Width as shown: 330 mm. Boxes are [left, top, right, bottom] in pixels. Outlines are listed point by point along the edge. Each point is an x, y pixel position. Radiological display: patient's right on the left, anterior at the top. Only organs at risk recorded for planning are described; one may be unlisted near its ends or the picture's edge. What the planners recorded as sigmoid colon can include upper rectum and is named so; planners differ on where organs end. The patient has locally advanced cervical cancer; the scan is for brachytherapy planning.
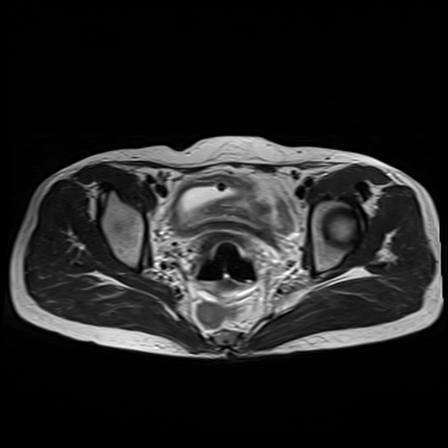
Pelvic MRI for brachytherapy planning, axial T2-weighted image.
Level: about 2 cm cranial to the center of the femoral heads. Organs at risk on this image: the urinary bladder, the rectum and the left femoral head. The urinary bladder measures 75 x 49 mm (width x depth). The rectum is 44 x 20 mm in width and depth here.
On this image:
- Urinary bladder: box [172, 176, 273, 243]
- Rectum: box [197, 300, 257, 325]
- Left femoral head: box [330, 216, 353, 240]